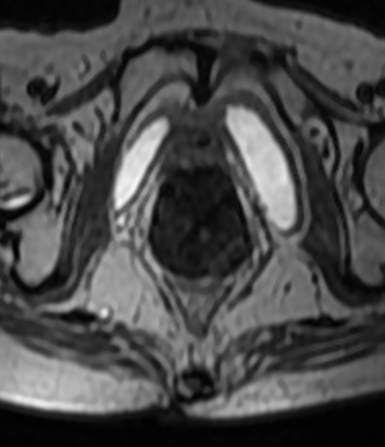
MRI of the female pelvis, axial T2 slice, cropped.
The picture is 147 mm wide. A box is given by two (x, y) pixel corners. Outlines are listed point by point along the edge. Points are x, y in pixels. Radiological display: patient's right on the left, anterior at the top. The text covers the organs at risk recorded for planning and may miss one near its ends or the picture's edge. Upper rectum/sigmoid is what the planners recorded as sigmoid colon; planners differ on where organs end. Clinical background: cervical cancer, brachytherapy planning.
A gap of 32 mm separates the bladder from the rectum on this image. This slice cuts the bladder in two places.
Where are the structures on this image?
The bladder (part 1) occupies outline (158, 113) (168, 115) (170, 123) (149, 160) (141, 182) (125, 209) (117, 211) (111, 205) (117, 170) (147, 119).
The bladder (part 2) occupies box (224, 98)-(299, 232).
The rectum occupies box (175, 286)-(223, 327).